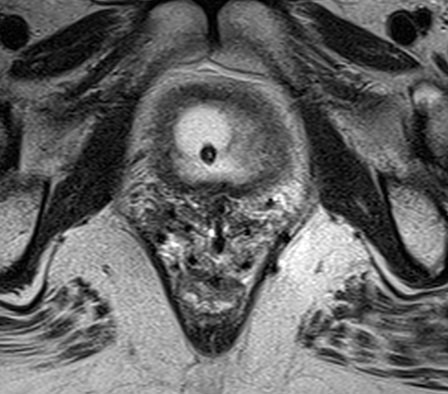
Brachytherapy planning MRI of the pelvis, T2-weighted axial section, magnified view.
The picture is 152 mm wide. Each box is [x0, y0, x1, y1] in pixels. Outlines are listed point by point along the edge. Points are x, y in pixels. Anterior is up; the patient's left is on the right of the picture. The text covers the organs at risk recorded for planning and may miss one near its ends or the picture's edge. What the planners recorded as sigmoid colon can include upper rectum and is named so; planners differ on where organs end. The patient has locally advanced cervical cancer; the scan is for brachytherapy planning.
The bladder measures 4.6 x 3.8 cm (width x depth).
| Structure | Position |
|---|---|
| bladder | box [155, 81, 290, 190] |
| rectum | box [173, 269, 244, 314] |